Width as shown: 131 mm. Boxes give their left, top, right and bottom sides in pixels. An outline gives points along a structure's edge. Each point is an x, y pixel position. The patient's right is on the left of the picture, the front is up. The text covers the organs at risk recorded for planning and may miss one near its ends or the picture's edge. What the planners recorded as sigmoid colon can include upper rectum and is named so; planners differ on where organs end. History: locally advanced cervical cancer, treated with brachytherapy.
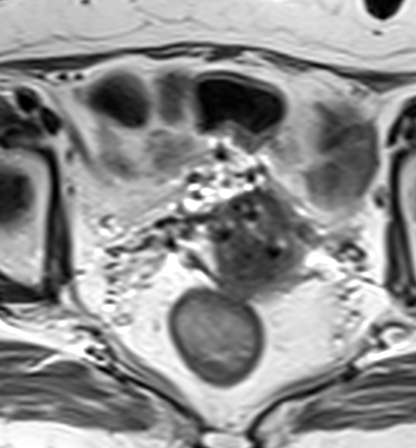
MRI of the female pelvis, axial T2 slice, cropped.
The rectum is 29 x 32 mm in width and depth here.
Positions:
- Bladder: box left=149, top=130, right=205, bottom=173
- Rectum: box left=171, top=288, right=262, bottom=388